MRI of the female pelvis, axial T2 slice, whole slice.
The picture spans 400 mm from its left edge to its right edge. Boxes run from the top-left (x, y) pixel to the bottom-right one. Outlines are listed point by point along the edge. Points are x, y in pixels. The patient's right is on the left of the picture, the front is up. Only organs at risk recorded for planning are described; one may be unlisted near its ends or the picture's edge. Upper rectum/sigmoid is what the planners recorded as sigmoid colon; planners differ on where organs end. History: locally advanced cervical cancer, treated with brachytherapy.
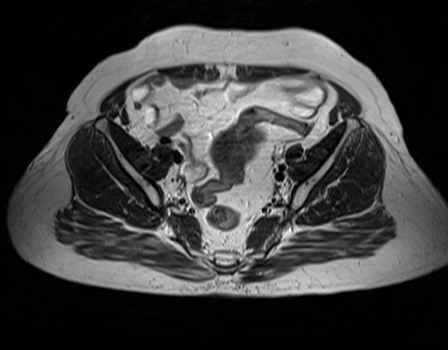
The slice passes about 5.5 cm cranial to the center of the femoral heads. This slice includes the upper rectum/sigmoid colon. This slice cuts the upper rectum/sigmoid colon in two places.
[{"name": "upper rectum/sigmoid colon (part 1)", "at": "outline 227,170 231,170 235,174 235,181 228,189 214,193 213,195 214,200 212,203 199,205 191,198 192,189 196,185 200,185 212,178 220,178"}, {"name": "upper rectum/sigmoid colon (part 2)", "at": "outline 214,206 226,206 228,207 237,216 237,221 230,228 217,228 213,227 206,220 206,214"}]